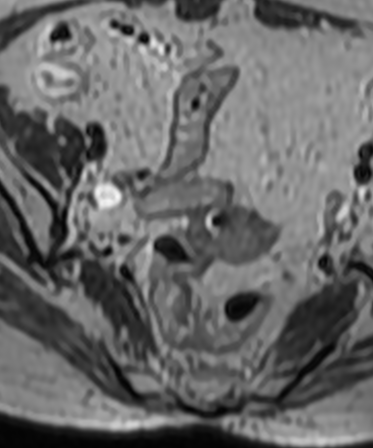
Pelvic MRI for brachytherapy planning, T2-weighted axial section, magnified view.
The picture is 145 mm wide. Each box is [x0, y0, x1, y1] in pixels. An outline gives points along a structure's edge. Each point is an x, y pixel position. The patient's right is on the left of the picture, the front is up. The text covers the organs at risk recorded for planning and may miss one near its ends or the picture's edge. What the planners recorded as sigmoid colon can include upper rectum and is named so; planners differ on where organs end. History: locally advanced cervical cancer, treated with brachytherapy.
The upper rectum/sigmoid lies across the midline.
The upper rectum/sigmoid is seen at box [148, 237, 271, 351].